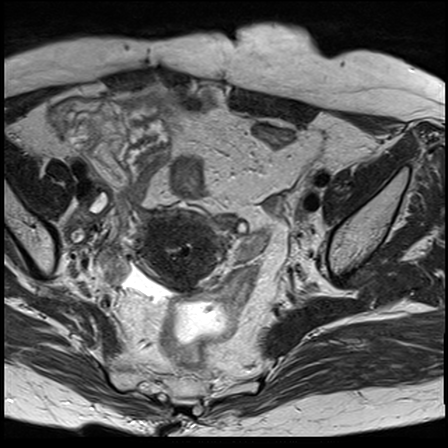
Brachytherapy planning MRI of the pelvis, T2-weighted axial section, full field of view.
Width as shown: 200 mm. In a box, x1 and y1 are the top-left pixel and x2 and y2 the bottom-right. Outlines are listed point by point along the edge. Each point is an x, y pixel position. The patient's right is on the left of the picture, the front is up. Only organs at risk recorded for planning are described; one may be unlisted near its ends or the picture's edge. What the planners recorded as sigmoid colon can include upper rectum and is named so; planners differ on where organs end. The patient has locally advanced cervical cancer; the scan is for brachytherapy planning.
The slice passes about 4 cm above the center of the femoral heads. Organs at risk on this slice: the upper rectum/sigmoid colon. The upper rectum/sigmoid colon lies across the midline.
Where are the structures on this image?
The upper rectum/sigmoid colon lies at outline 265,227 270,234 233,332 209,346 198,364 182,366 167,357 157,340 168,300 216,289 230,275 241,245.